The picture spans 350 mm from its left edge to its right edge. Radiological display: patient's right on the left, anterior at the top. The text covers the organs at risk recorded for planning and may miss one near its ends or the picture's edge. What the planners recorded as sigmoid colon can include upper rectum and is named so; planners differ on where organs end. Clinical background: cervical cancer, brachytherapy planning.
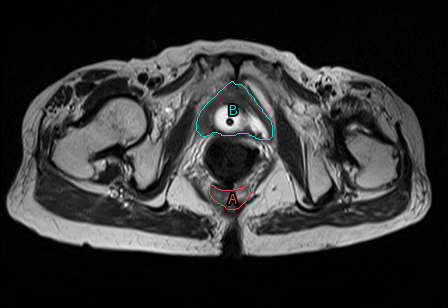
Brachytherapy planning MRI of the pelvis, T2-weighted axial section, with lettered outlines.
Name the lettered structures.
A: rectum
B: bladder
The slice passes about 2 cm caudal to the center of the femoral heads.